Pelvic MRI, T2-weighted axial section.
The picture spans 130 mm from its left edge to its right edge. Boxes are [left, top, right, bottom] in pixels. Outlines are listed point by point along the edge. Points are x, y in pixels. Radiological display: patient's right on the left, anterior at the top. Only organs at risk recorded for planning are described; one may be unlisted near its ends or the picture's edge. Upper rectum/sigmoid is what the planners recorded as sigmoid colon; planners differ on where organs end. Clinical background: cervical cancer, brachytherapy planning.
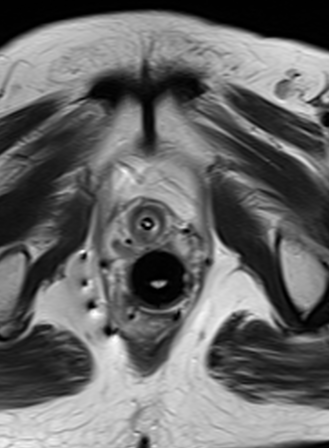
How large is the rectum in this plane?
The rectum is 26 x 16 mm in width and depth here.
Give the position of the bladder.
Outline 131,153 145,153 189,167 200,182 200,203 194,212 183,214 154,194 116,194 111,185 113,167 118,158.
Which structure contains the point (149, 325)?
Rectum.
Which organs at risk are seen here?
This slice includes the bladder and the rectum.
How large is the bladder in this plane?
The bladder is 36 x 25 mm in width and depth on this image.